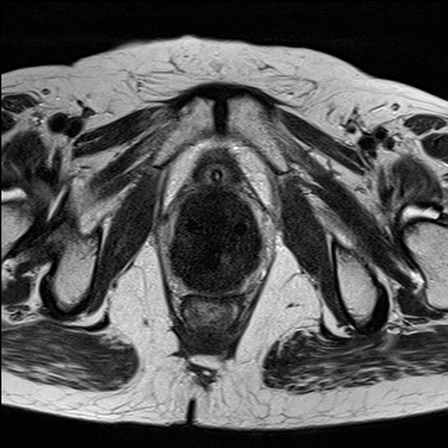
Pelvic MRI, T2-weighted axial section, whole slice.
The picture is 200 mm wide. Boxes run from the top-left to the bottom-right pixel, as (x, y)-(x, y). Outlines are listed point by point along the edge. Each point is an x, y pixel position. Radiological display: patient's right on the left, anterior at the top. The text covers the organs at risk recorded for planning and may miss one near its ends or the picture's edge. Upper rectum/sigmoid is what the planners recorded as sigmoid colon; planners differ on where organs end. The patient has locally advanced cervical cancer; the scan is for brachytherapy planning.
Level: about 3 cm caudal to the center of the femoral heads. The rectum measures 28 x 19 mm (width x depth).
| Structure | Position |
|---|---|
| rectum | box (182, 294)-(244, 335) |